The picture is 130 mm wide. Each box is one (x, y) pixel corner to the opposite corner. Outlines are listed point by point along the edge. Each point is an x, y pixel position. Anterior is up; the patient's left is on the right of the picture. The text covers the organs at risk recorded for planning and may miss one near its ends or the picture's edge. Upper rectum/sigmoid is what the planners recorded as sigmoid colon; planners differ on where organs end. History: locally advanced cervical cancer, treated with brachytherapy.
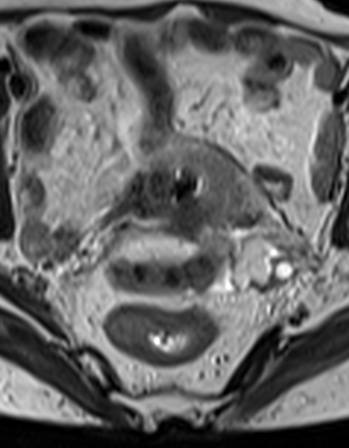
Pelvic MRI for brachytherapy planning, axial T2 slice.
Organs at risk on this image: the rectum and the upper rectum/sigmoid colon. The rectum is 44 x 25 mm in width and depth here. The upper rectum/sigmoid colon lies across the midline.
The rectum lies at box (100, 303) to (216, 369).
The upper rectum/sigmoid colon occupies box (106, 259) to (216, 290).